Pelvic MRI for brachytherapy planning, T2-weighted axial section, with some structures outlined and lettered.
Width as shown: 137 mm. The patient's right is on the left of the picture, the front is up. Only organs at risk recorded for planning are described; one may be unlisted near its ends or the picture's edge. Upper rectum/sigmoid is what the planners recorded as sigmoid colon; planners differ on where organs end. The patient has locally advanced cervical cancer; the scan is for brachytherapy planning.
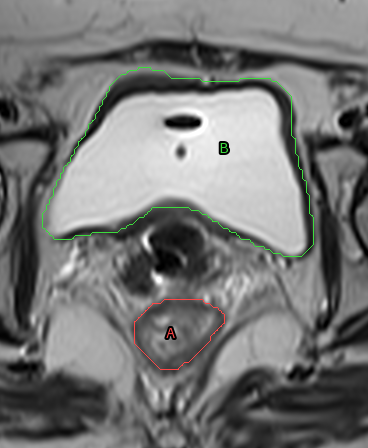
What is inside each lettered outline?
A: rectum
B: bladder